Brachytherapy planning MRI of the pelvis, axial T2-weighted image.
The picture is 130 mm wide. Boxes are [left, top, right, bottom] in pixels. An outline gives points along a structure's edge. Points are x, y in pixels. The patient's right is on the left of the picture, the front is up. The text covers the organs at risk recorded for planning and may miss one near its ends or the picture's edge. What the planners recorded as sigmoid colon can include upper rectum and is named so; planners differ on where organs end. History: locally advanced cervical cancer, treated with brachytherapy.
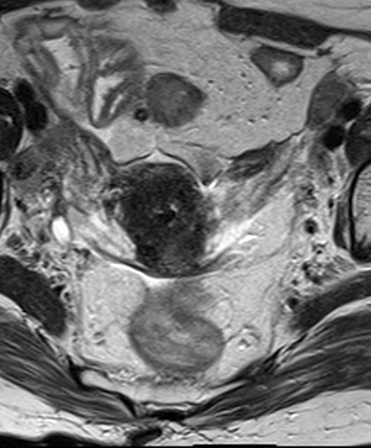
The urinary bladder is 5 x 5 mm in width and depth on this image.
Urinary bladder: box [136, 107, 149, 120].
The rectum lies at outline 175,284 191,284 202,290 202,298 186,316 191,322 213,327 220,336 215,359 200,368 165,366 140,352 132,341 134,315 156,295.